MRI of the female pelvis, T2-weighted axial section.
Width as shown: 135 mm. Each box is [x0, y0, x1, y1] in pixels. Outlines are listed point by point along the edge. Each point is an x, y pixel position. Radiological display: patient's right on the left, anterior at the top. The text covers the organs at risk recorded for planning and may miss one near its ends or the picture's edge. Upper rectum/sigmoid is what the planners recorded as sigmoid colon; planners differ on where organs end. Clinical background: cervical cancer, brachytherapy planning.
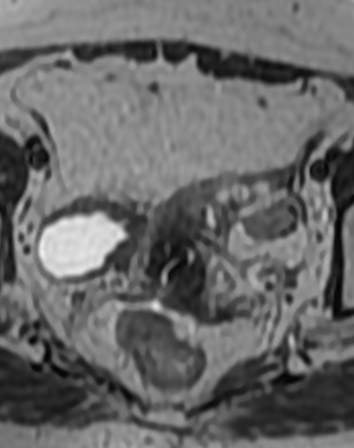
Organs at risk on this slice: the urinary bladder and the rectum. The urinary bladder is 42 x 30 mm in width and depth on this image. The rectum measures 34 x 30 mm (width x depth).
The urinary bladder is seen at outline 78,200 105,200 144,218 146,226 128,265 109,263 89,275 70,277 54,277 40,265 37,236 42,226 52,214.
The rectum occupies outline 124,308 150,308 167,316 179,339 202,349 202,374 185,384 161,384 146,378 136,357 115,341 115,316.